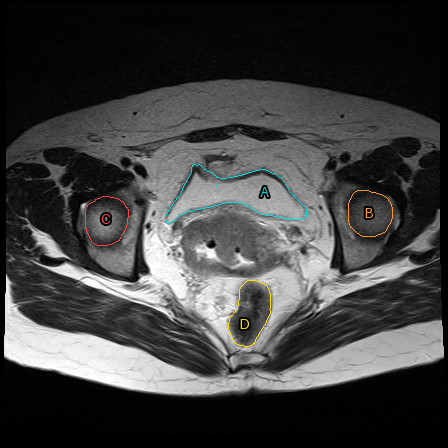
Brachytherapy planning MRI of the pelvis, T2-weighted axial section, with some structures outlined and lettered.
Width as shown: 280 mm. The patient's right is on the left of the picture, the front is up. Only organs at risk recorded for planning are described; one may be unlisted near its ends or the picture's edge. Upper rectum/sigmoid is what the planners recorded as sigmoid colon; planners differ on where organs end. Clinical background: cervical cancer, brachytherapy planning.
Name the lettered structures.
A: urinary bladder
B: left femoral head
C: right femoral head
D: rectum
This image is taken about 1.5 cm above the center of the femoral heads. The urinary bladder is 8.9 x 3.8 cm in width and depth on this image. The rectum is 2.7 x 4.2 cm in width and depth here. A gap of 41 mm separates the urinary bladder from the rectum on this image.